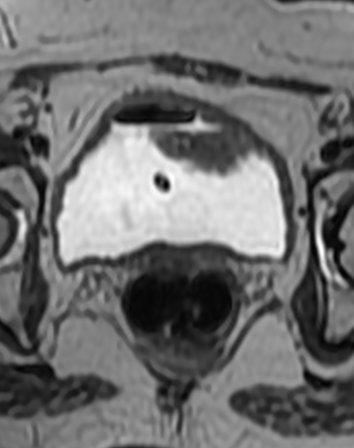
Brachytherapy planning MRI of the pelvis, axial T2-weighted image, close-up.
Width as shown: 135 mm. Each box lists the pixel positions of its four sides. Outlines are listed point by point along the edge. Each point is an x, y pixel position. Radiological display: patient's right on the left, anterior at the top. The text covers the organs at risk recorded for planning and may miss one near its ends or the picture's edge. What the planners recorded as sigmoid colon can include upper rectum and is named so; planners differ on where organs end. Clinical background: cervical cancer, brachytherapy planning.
Organs at risk on this slice: the bladder. The bladder is 93 x 68 mm in width and depth on this image.
The bladder occupies outline (124, 89) (175, 91) (249, 122) (280, 156) (292, 183) (294, 236) (284, 257) (249, 259) (224, 249) (158, 247) (95, 265) (58, 261) (52, 238) (54, 183) (70, 152).